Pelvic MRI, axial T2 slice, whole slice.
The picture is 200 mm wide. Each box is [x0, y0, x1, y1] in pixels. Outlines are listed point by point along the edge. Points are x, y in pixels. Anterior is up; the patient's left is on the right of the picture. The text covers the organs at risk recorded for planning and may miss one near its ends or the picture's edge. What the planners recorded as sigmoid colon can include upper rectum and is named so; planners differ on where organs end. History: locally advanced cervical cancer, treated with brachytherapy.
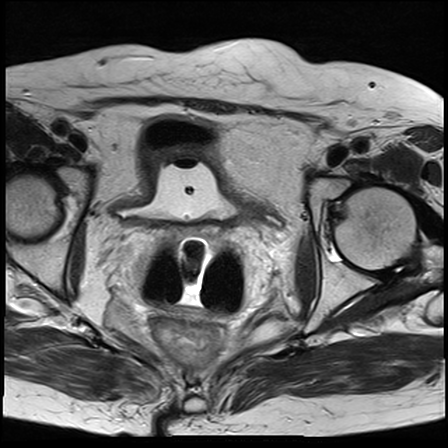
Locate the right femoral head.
Box [0, 176, 55, 237].
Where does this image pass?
The slice passes near the center of the femoral heads.
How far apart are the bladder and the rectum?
A gap of 41 mm separates the urinary bladder from the rectum on this image.
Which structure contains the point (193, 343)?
Rectum.
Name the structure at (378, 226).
Left femoral head.
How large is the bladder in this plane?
The urinary bladder measures 79 x 50 mm (width x depth).